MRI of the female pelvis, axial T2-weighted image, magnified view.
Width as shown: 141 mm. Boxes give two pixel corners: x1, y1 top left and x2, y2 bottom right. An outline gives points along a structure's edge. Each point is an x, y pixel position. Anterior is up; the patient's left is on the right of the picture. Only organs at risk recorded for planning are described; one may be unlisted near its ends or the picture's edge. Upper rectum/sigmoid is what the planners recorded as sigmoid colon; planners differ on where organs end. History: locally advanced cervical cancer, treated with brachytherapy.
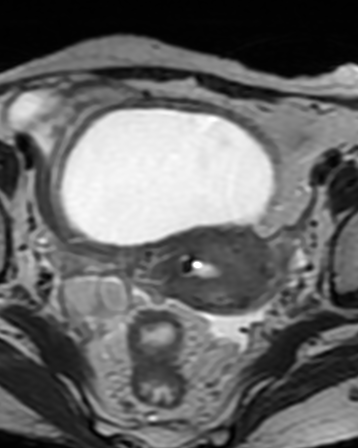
The bladder measures 88 x 57 mm (width x depth). The upper rectum/sigmoid is seen to the patient's right of the midline.
The bladder occupies outline 129,101 203,102 261,128 279,158 279,188 268,215 241,225 185,230 147,244 94,242 75,234 56,206 61,156 91,115.
The upper rectum/sigmoid is seen at outline 136,312 166,314 182,325 180,346 171,365 183,384 183,398 174,408 161,408 144,400 134,386 126,325.